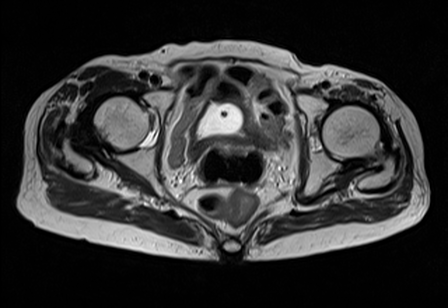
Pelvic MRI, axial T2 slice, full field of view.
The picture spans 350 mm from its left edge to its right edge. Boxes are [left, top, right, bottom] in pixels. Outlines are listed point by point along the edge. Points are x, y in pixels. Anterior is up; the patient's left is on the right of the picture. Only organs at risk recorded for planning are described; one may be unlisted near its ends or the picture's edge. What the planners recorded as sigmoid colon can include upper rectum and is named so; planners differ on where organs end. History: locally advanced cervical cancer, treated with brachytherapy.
The slice passes near the center of the femoral heads. This slice includes the bladder, the rectum and both femoral heads. A gap of 28 mm separates the bladder from the rectum on this image. In this plane the right femoral head is 46 mm across and the left 48 mm.
The bladder is seen at outline 220,80 235,87 245,97 255,116 273,137 273,144 263,146 249,140 216,139 199,156 189,158 191,129 202,115 213,87.
Rectum: outline 237,189 252,193 258,198 256,207 241,224 230,226 202,213 198,205 199,193 230,195.
Right femoral head: outline 116,97 130,98 147,115 144,135 125,149 108,144 104,135 90,122 108,98.
Left femoral head: outline 345,107 366,108 377,118 380,142 370,156 342,157 326,146 324,137 326,115.